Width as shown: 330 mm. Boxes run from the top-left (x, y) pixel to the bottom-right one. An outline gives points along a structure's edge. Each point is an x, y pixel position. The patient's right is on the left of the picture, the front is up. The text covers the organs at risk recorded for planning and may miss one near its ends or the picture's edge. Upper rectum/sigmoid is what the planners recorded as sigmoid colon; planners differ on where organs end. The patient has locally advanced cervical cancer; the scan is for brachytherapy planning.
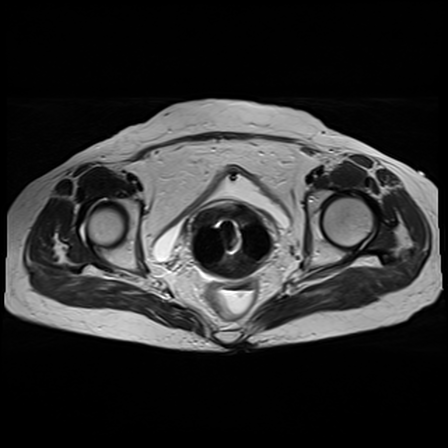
Brachytherapy planning MRI of the pelvis, axial T2 slice.
Level: about 1 cm above the center of the femoral heads. The rectum is 41 x 32 mm in width and depth here.
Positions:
- Bladder: outline 228,165 240,167 252,175 289,210 287,230 280,233 275,220 265,210 247,200 217,199 207,202 193,214 164,261 154,261 150,255 151,241 210,184 217,172
- Rectum: box (203, 277) to (258, 320)
- Right femoral head: box (88, 207) to (122, 245)
- Left femoral head: box (325, 197) to (371, 245)